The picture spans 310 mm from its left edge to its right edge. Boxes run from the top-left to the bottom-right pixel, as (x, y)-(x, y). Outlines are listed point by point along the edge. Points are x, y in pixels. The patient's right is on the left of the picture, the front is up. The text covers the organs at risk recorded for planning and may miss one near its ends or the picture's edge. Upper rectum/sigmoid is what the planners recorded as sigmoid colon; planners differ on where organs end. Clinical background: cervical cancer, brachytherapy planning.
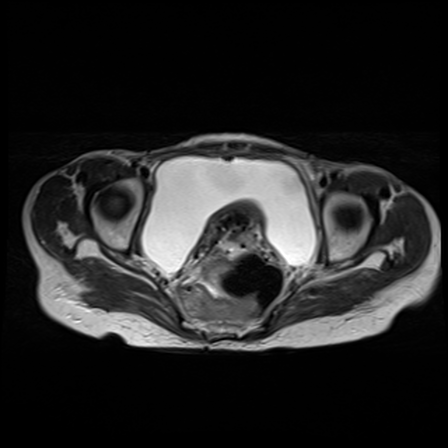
MRI of the female pelvis, axial T2-weighted image.
This image is taken about 2 cm cranial to the center of the femoral heads. This slice includes the bladder, the rectum and the right femoral head. The bladder is 12.1 x 8.4 cm in width and depth on this image.
The bladder is seen at box (140, 153)-(314, 273).
The rectum lies at box (176, 253)-(282, 318).
Right femoral head: box (105, 195)-(128, 213).